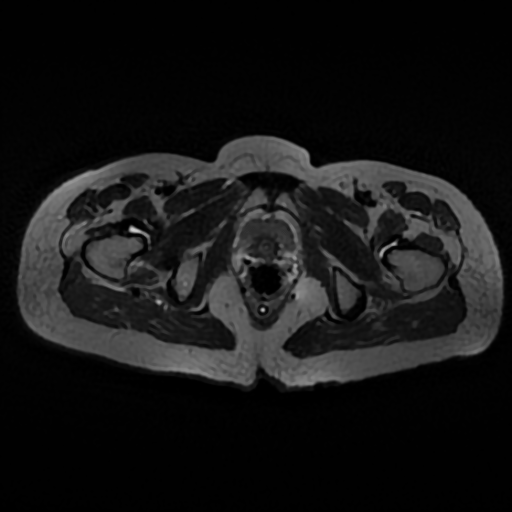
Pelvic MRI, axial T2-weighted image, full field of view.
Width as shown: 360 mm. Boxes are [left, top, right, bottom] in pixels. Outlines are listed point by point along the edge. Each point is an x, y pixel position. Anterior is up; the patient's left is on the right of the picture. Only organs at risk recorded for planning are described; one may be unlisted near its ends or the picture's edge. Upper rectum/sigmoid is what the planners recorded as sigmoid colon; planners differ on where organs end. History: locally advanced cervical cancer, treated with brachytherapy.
The slice passes about 2.5 cm below the center of the femoral heads.
Structures:
- Urinary bladder: outline 252,218 271,218 286,223 293,235 292,247 287,248 273,238 264,238 245,247 241,246 239,234 246,222
- Rectum: outline 253,294 256,295 257,298 261,302 269,302 278,296 282,297 283,300 281,304 275,308 269,315 264,316 252,304 250,297